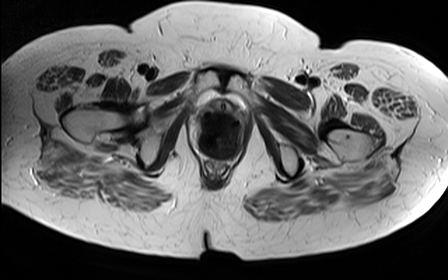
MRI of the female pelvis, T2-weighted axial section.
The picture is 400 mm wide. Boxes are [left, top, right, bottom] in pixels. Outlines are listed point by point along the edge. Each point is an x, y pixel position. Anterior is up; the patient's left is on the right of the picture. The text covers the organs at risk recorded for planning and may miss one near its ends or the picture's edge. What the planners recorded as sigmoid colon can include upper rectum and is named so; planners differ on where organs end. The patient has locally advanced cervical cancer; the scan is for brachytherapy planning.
The slice passes about 2.5 cm below the center of the femoral heads. This slice includes the rectum. The rectum measures 20 x 15 mm (width x depth).
Positions:
- Rectum: box [204, 160, 226, 175]